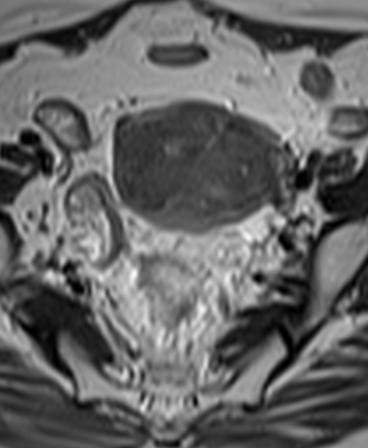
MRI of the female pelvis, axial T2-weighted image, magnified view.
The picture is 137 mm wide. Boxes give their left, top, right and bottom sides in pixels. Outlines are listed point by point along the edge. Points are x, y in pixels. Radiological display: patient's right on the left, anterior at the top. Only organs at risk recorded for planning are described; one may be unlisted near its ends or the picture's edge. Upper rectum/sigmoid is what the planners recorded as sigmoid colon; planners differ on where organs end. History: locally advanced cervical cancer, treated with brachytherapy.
Organs at risk on this slice: the upper rectum/sigmoid colon. The upper rectum/sigmoid colon appears as two separate parts on this slice.
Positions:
- Upper rectum/sigmoid colon (part 1): box left=70, top=176, right=122, bottom=263
- Upper rectum/sigmoid colon (part 2): box left=141, top=254, right=196, bottom=323